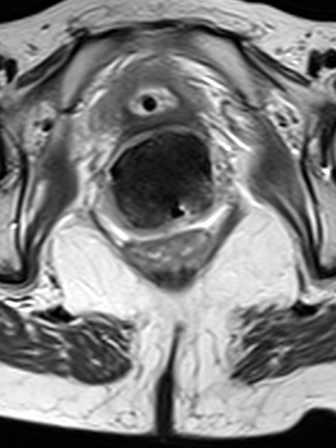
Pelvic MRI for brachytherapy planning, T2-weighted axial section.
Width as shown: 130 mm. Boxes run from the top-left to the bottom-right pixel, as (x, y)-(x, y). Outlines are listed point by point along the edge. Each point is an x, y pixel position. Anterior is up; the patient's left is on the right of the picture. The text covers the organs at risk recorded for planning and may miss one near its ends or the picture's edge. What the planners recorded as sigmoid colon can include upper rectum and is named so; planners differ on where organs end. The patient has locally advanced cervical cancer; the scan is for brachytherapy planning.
Organs at risk on this image: the bladder and the rectum. The bladder is 4.0 x 2.1 cm in width and depth on this image. The rectum is 3.6 x 2.2 cm in width and depth here.
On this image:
- Bladder: box (92, 75)-(196, 128)
- Rectum: box (124, 231)-(215, 285)